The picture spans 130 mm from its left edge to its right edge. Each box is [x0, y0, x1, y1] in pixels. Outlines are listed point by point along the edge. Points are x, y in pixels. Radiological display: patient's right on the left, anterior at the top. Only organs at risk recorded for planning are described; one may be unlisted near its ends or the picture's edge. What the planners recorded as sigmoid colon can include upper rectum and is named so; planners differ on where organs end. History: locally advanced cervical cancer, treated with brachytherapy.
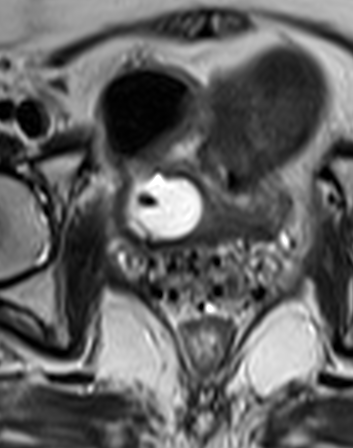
Pelvic MRI, T2-weighted axial section.
Organs at risk on this slice: the bladder and the rectum. The rectum is 21 x 20 mm in width and depth here.
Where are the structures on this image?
The bladder lies at box [99, 51, 291, 244].
Rectum: box [180, 320, 237, 373].